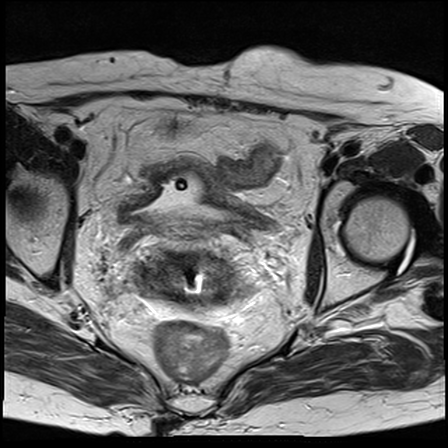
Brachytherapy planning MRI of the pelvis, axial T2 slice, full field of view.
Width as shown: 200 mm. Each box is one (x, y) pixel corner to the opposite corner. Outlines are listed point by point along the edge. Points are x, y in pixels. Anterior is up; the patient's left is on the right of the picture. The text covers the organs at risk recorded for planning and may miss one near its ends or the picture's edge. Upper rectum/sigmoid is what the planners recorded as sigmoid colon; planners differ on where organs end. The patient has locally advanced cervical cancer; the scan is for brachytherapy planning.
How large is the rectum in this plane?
The rectum is 35 x 29 mm in width and depth here.
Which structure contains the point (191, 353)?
Rectum.
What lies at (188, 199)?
Urinary bladder.
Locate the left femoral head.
Outline 363,199 391,202 402,210 408,220 402,245 377,261 367,261 353,255 346,242 347,217 354,205.
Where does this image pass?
The slice passes about 1 cm above the center of the femoral heads.
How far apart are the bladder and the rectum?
A gap of 36 mm separates the urinary bladder from the rectum on this image.